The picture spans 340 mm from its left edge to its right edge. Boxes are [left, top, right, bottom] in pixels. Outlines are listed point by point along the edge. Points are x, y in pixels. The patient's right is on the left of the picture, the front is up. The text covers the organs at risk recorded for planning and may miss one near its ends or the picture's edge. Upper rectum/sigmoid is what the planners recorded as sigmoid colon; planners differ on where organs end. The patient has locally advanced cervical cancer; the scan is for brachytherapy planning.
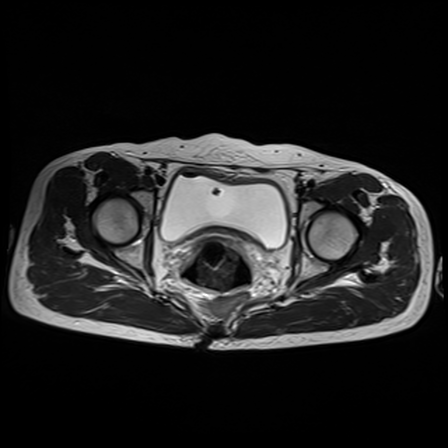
Brachytherapy planning MRI of the pelvis, axial T2-weighted image.
This image is taken about 0.5 cm above the center of the femoral heads. The rectum measures 3.2 x 2.1 cm (width x depth).
Urinary bladder: outline 182,165 212,168 235,177 262,177 276,182 283,192 289,213 286,242 269,249 247,233 228,226 206,226 172,241 164,241 160,231 163,199 172,174.
The rectum lies at outline 244,290 248,291 249,294 248,300 241,305 237,307 230,314 224,317 220,317 214,314 210,310 209,307 210,298 217,296 230,297 231,296 235,296.
The right femoral head is seen at outline 109,199 125,200 136,216 136,228 133,235 121,242 104,240 94,226 95,213 101,205.
The left femoral head occupies outline 324,213 342,214 357,230 357,237 349,249 338,258 322,258 308,244 310,227.